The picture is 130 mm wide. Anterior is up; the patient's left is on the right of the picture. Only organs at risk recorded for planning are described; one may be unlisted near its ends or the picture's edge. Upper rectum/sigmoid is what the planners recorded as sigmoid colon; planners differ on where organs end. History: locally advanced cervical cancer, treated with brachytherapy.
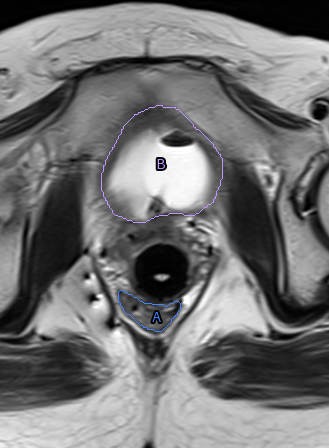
MRI of the female pelvis, T2-weighted axial section, with lettered outlines.
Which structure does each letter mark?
A: rectum
B: bladder
The bladder is 48 x 46 mm in width and depth on this image.